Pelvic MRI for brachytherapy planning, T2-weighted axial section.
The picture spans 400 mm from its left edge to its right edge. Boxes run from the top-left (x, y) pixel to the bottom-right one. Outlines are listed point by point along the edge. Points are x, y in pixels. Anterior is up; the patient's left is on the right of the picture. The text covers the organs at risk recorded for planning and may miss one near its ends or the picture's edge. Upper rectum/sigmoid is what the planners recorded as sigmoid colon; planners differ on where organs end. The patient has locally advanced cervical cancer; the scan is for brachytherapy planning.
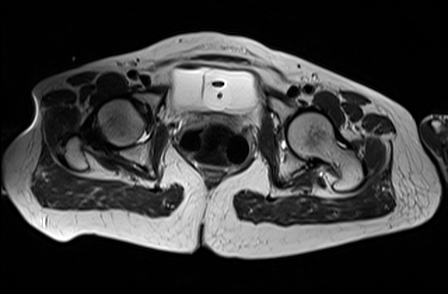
Level: about 1 cm below the center of the femoral heads. The bladder measures 81 x 46 mm (width x depth). The rectum measures 19 x 14 mm (width x depth). The bladder and the rectum lie 51 mm apart at their closest.
The bladder lies at outline 179,63 254,72 261,83 259,95 251,109 238,114 186,108 177,111 171,104 171,73.
The rectum is seen at outline 207,170 219,170 221,171 223,174 221,179 214,184 207,182 203,177 205,171.
The right femoral head occupies outline 111,100 129,101 143,118 140,135 129,144 114,144 108,142 100,129 100,109.